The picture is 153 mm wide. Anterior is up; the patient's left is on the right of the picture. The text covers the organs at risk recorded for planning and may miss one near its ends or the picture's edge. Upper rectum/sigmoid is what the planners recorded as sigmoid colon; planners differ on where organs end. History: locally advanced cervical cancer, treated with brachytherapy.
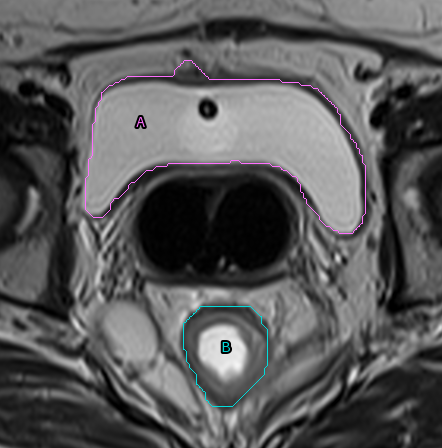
Brachytherapy planning MRI of the pelvis, axial T2-weighted image, with some structures outlined and lettered.
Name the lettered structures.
A: bladder
B: rectum
The rectum measures 30 x 35 mm (width x depth).